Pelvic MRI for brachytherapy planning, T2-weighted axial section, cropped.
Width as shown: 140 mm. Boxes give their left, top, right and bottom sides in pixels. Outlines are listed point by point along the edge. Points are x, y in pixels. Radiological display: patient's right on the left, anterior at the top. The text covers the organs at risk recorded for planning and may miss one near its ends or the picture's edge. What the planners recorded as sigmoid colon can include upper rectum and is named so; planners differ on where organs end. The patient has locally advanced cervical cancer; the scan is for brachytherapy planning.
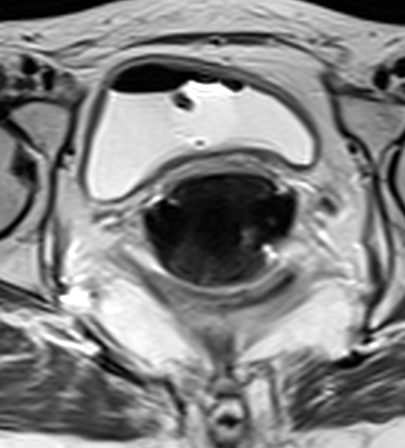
The urinary bladder measures 80 x 52 mm (width x depth). The rectum measures 57 x 32 mm (width x depth). A gap of 29 mm separates the urinary bladder from the rectum on this image.
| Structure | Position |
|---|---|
| urinary bladder | box left=84, top=54, right=315, bottom=202 |
| rectum | outline (293, 264) (302, 267) (305, 273) (299, 293) (255, 335) (228, 353) (207, 347) (186, 323) (162, 302) (153, 299) (144, 287) (147, 278) (159, 275) (189, 296) (240, 296) (264, 290) |